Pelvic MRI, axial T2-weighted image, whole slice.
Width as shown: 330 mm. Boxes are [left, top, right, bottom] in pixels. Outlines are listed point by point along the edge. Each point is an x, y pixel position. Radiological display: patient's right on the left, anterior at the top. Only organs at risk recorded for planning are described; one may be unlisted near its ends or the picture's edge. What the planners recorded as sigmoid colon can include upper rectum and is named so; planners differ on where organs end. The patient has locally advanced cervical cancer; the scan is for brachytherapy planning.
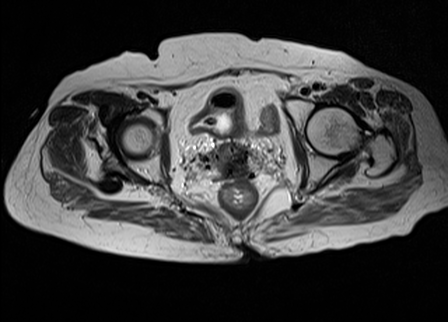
Level: near the center of the femoral heads. Organs at risk on this slice: the urinary bladder, the rectum and the right femoral head. A gap of 36 mm separates the urinary bladder from the rectum on this image.
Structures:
- Urinary bladder: box [189, 87, 247, 135]
- Rectum: box [220, 183, 257, 219]
- Right femoral head: box [123, 123, 152, 152]